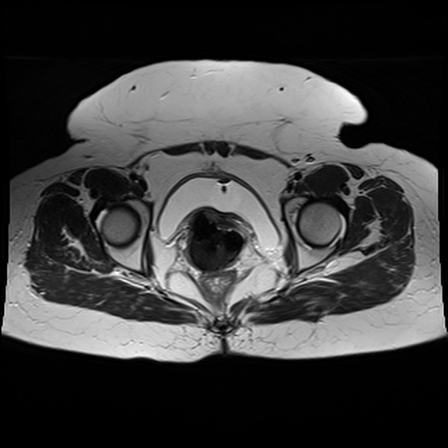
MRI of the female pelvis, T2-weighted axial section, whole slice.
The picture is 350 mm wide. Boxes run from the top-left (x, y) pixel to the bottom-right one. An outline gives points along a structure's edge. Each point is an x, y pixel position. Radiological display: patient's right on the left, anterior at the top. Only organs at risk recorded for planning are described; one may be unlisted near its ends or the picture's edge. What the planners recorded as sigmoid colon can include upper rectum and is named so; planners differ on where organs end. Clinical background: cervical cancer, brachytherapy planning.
This image is taken about 1.5 cm above the center of the femoral heads. The urinary bladder measures 9.7 x 6.3 cm (width x depth). The urinary bladder and the rectum lie 30 mm apart at their closest.
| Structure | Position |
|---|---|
| urinary bladder | outline 206,171 224,171 251,184 269,210 279,233 279,242 273,249 263,248 242,217 212,206 191,210 168,240 160,240 156,219 171,186 186,174 |
| rectum | outline 228,269 233,270 234,277 223,297 216,298 213,297 203,286 202,286 200,279 202,276 205,275 209,275 210,273 221,273 |
| right femoral head | outline 112,212 123,212 133,220 133,234 126,242 112,241 105,235 105,221 |
| left femoral head | outline 312,205 329,205 338,217 335,233 322,242 307,238 301,230 303,213 |